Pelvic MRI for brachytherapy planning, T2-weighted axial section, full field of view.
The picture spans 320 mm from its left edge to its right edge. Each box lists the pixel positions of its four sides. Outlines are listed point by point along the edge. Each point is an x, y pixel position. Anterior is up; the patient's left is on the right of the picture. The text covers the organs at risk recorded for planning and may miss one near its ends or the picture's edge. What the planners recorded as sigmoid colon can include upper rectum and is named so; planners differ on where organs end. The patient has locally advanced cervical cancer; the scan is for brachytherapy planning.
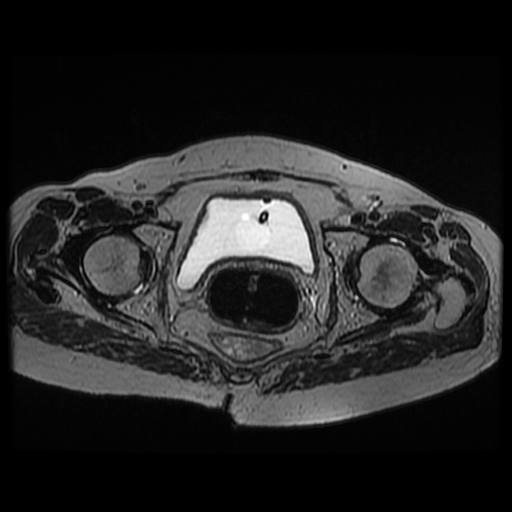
This image is taken near the center of the femoral heads. This slice includes the bladder, the rectum and both femoral heads.
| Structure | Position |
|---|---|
| bladder | box left=176, top=189, right=316, bottom=290 |
| rectum | box left=209, top=330, right=281, bottom=363 |
| right femoral head | box left=83, top=236, right=141, bottom=295 |
| left femoral head | box left=357, top=244, right=416, bottom=308 |